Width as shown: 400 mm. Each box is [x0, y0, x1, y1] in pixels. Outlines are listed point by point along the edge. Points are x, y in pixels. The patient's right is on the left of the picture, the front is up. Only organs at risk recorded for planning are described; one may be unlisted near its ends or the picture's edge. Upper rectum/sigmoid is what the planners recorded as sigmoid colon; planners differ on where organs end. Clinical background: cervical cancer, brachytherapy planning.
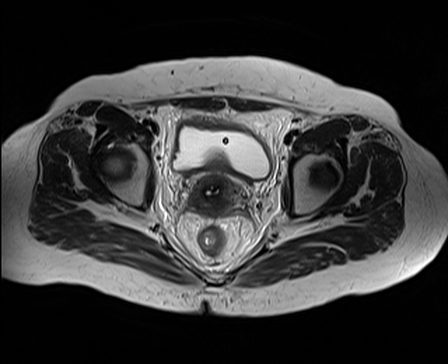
Pelvic MRI, axial T2-weighted image, full field of view.
The slice passes about 2 cm cranial to the center of the femoral heads.
[{"name": "urinary bladder", "at": "outline 188,116 212,116 244,125 269,149 272,158 270,171 262,178 252,178 224,167 199,172 175,171 172,168 177,137 175,128"}, {"name": "rectum", "at": "outline 209,226 217,226 223,231 223,247 216,256 210,256 199,244 199,234"}, {"name": "right femoral head", "at": "outline 112,153 119,154 125,160 123,168 116,174 111,174 104,168 105,160"}]